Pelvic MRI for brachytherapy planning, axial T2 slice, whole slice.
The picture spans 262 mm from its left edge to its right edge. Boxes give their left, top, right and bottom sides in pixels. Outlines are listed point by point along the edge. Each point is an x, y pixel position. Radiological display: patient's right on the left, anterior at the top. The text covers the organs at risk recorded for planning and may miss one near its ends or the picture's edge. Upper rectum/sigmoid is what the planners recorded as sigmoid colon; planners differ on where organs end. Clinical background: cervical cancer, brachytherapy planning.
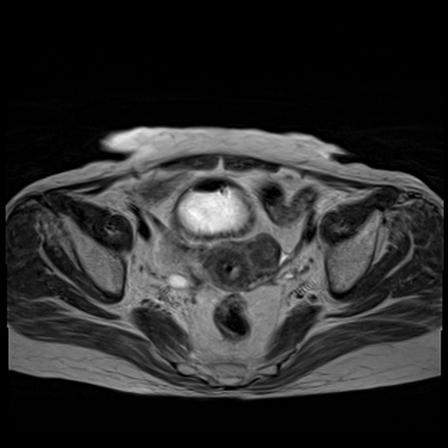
The slice passes about 3.5 cm above the center of the femoral heads. Organs at risk on this image: the urinary bladder and the rectum. The urinary bladder measures 47 x 35 mm (width x depth). The rectum is 22 x 25 mm in width and depth here.
[{"name": "urinary bladder", "at": "box left=174, top=178, right=252, bottom=237"}, {"name": "rectum", "at": "box left=210, top=294, right=247, bottom=336"}]